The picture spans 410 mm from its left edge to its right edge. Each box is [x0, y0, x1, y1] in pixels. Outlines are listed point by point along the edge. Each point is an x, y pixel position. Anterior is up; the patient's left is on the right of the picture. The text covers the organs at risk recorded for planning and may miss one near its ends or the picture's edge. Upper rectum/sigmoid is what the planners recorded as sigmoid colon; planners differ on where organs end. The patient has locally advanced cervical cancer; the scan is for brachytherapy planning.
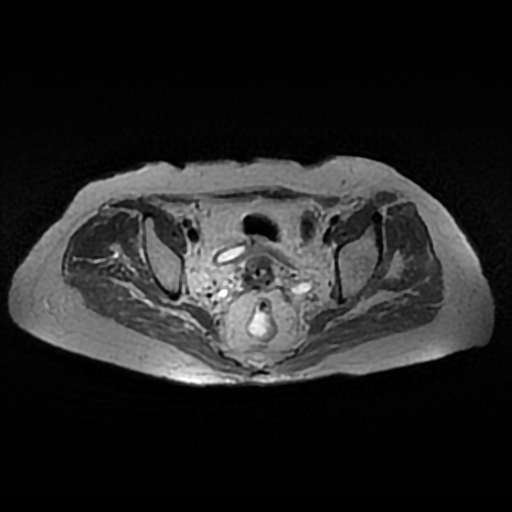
Brachytherapy planning MRI of the pelvis, axial T2 slice, whole slice.
The slice passes about 3 cm above the center of the femoral heads. Organs at risk on this image: the bladder and the rectum. The rectum is 26 x 35 mm in width and depth here.
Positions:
- Bladder: outline 238,242 251,242 274,245 283,251 293,260 294,263 293,265 288,266 276,257 261,251 251,252 227,264 217,264 214,262 213,257 220,249 225,246 230,246
- Rectum: outline 260,297 270,299 273,304 273,318 277,327 277,333 270,340 258,340 250,336 245,330 245,325